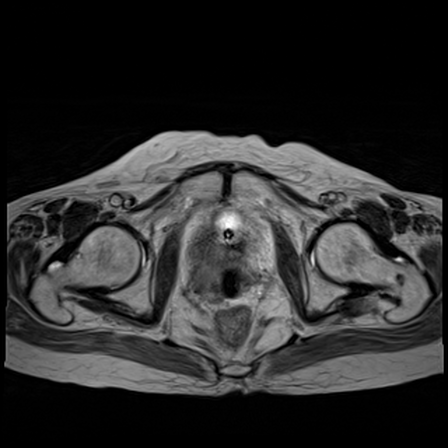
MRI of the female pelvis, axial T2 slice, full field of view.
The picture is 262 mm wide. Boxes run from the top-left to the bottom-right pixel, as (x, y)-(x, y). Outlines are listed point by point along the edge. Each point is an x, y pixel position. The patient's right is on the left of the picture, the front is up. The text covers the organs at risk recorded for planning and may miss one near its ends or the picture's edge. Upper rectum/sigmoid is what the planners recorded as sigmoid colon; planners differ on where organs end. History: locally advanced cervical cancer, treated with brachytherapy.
Level: about 1 cm below the center of the femoral heads. Organs at risk on this slice: the urinary bladder and the rectum. The urinary bladder measures 20 x 14 mm (width x depth). The rectum measures 22 x 25 mm (width x depth). The urinary bladder and the rectum lie 44 mm apart at their closest.
The urinary bladder occupies box (207, 207)-(241, 230).
The rectum lies at box (216, 305)-(252, 346).